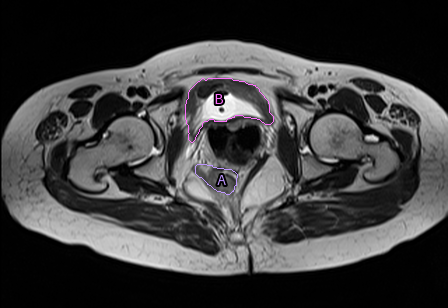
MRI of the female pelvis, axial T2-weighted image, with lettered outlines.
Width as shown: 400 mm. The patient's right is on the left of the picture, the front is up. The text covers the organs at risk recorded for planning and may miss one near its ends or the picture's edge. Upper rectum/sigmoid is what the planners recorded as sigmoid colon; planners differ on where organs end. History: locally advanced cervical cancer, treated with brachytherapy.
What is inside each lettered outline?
A: rectum
B: urinary bladder
Level: about 1.5 cm below the center of the femoral heads. The rectum is 39 x 28 mm in width and depth here. A gap of 21 mm separates the urinary bladder from the rectum on this image.